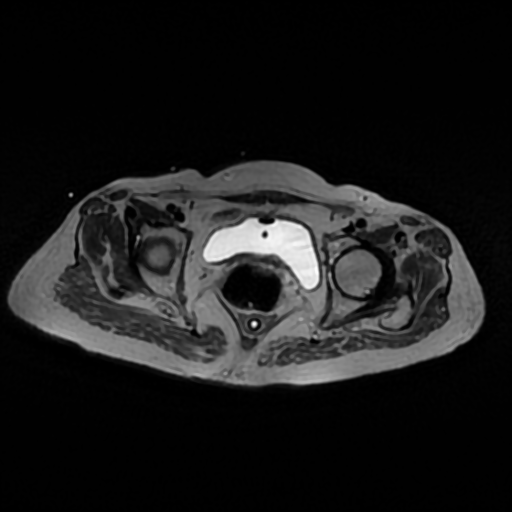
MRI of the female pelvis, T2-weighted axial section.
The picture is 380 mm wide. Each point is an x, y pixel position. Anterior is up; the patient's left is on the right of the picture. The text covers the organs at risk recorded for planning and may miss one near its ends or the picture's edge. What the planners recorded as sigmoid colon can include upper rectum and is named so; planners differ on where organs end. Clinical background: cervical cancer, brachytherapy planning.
Level: near the widest part of the femoral heads. Organs at risk on this image: the bladder, the rectum and both femoral heads. The rectum is 27 x 15 mm in width and depth here. The bladder and the rectum lie 29 mm apart at their closest.
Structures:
- Bladder: (291, 242)
- Rectum: (253, 323)
- Right femoral head: (157, 256)
- Left femoral head: (356, 273)